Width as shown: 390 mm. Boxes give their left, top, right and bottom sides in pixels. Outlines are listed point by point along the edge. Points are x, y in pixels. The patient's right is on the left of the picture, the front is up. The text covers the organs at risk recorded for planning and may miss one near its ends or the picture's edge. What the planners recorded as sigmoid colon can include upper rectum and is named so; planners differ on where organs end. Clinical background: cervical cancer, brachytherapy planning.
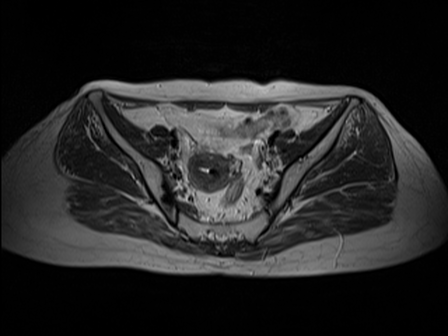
Brachytherapy planning MRI of the pelvis, axial T2 slice, full field of view.
Level: about 6 cm cranial to the center of the femoral heads.
The upper rectum/sigmoid lies at box left=224, top=174, right=243, bottom=201.